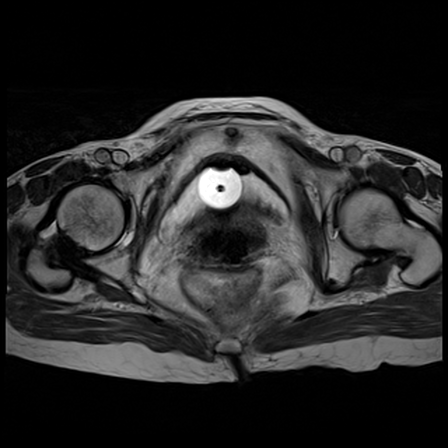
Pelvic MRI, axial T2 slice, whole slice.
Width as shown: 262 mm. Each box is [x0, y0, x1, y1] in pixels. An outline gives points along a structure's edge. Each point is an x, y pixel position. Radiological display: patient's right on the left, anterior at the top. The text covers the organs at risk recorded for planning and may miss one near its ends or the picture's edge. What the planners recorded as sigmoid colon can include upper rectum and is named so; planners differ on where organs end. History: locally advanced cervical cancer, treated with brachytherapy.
This image is taken about 1 cm below the center of the femoral heads. This slice includes the urinary bladder and the rectum. The urinary bladder is 79 x 54 mm in width and depth on this image. The rectum is 46 x 27 mm in width and depth here.
Urinary bladder: outline 209,151 238,153 251,160 284,191 290,207 289,220 282,221 254,203 237,203 210,210 191,233 175,242 160,241 157,231 165,210 192,165.
Rectum: outline 245,266 252,266 258,270 259,283 245,300 224,311 207,311 202,308 182,284 182,272 186,268 237,269.